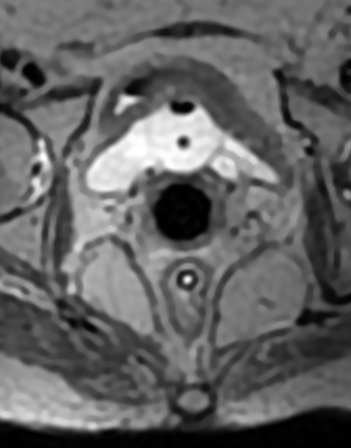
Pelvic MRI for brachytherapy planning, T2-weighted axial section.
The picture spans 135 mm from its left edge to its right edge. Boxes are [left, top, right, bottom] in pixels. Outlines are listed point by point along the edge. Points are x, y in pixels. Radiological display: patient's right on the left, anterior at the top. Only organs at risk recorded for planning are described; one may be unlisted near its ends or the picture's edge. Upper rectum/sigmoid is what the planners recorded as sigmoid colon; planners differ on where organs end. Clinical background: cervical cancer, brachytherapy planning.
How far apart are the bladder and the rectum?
A gap of 32 mm separates the bladder from the rectum on this image.
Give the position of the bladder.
Box [77, 58, 296, 197].
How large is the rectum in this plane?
The rectum is 18 x 30 mm in width and depth here.
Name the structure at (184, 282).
Rectum.
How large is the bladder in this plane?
The bladder is 84 x 54 mm in width and depth on this image.